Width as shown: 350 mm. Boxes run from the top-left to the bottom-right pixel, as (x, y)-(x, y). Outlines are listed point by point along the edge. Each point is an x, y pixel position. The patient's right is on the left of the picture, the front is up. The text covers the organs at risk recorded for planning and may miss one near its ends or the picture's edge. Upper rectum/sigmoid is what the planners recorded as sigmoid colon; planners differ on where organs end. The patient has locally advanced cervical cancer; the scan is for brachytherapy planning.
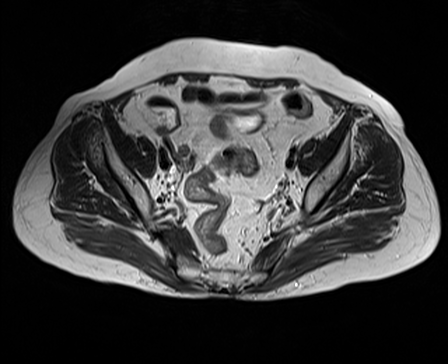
MRI of the female pelvis, axial T2 slice, full field of view.
The slice passes about 5 cm cranial to the center of the femoral heads. The upper rectum/sigmoid colon lies to the patient's right of the midline.
[{"name": "upper rectum/sigmoid colon", "at": "outline (205, 165) (213, 175) (210, 186) (228, 199) (227, 212) (216, 228) (226, 240) (226, 248) (220, 254) (212, 254) (195, 235) (195, 221) (216, 206) (192, 202) (184, 193) (186, 178)"}]